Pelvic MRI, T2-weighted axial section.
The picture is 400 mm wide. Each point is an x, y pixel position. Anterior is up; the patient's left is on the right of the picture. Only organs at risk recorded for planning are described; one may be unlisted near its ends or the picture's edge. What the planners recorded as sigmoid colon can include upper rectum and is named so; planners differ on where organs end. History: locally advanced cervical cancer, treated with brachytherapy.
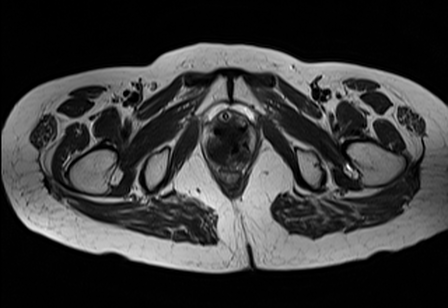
The slice passes about 3.5 cm caudal to the center of the femoral heads. Organs at risk on this slice: the rectum. The rectum measures 21 x 15 mm (width x depth).
The rectum lies at (231, 178).